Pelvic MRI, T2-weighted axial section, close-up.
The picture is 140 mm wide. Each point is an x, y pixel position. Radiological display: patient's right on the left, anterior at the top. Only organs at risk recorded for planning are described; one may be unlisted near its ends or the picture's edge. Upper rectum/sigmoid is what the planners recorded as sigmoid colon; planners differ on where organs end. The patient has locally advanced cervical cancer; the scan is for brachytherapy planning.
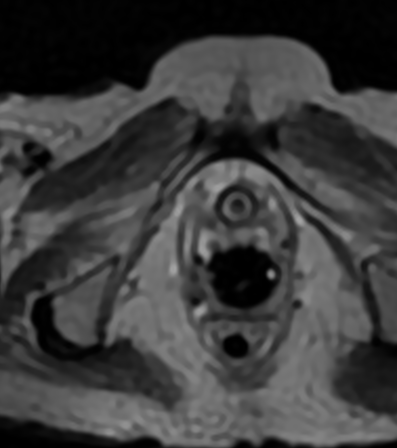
Organs at risk on this slice: the rectum. The rectum is 27 x 20 mm in width and depth here.
The rectum is seen at (240, 343).